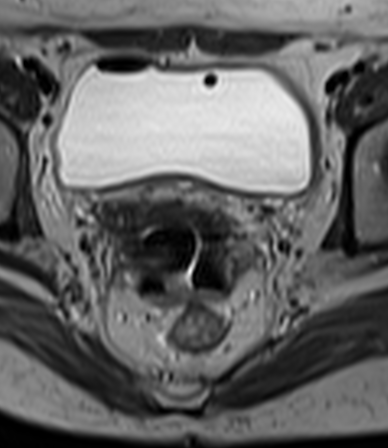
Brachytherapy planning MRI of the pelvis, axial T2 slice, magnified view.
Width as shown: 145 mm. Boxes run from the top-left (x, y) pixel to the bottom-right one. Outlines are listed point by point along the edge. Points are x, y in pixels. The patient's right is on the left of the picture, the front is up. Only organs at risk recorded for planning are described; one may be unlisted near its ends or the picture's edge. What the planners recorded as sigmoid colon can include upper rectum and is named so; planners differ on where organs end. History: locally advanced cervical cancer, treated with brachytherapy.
Organs at risk on this image: the urinary bladder and the rectum.
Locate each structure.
Urinary bladder: box (52, 55) to (318, 198).
Rectum: box (172, 303) to (227, 350).